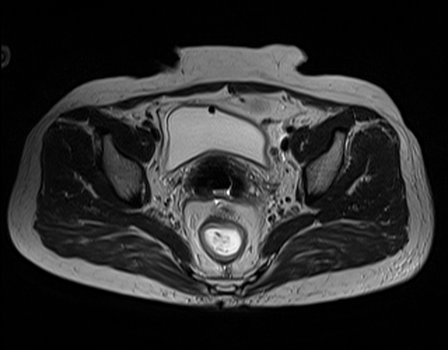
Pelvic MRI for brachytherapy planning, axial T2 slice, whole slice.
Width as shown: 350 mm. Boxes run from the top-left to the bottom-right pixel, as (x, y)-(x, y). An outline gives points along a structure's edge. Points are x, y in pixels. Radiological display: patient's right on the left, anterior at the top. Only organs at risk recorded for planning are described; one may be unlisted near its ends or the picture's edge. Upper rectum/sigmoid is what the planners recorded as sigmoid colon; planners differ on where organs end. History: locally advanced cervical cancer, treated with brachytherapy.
The slice passes about 4 cm cranial to the center of the femoral heads. The bladder is 81 x 53 mm in width and depth on this image. The rectum is 39 x 36 mm in width and depth here.
The bladder lies at box (164, 105)-(266, 171).
The rectum lies at box (199, 217)-(248, 262).